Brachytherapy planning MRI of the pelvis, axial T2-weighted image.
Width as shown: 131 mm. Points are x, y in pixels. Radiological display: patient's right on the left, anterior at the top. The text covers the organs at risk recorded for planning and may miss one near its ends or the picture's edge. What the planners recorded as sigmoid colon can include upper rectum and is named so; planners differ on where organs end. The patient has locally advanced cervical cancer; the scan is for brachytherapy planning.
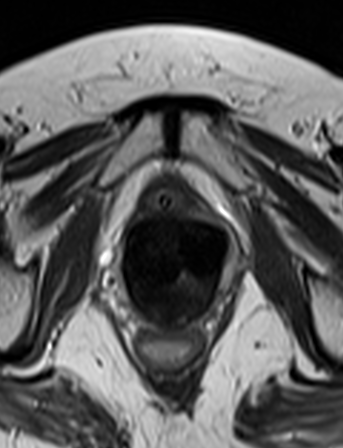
Organs at risk on this image: the rectum. The rectum is 23 x 13 mm in width and depth here.
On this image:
- Rectum: (161, 350)